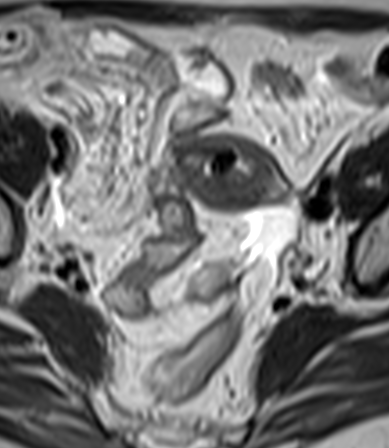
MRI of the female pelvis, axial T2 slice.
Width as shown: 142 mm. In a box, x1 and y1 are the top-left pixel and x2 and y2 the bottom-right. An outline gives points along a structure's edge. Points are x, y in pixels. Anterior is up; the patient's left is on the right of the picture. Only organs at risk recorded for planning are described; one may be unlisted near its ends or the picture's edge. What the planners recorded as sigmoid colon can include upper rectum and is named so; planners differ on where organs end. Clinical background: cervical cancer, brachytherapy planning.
Organs at risk on this image: the upper rectum/sigmoid. The upper rectum/sigmoid lies across the midline.
The upper rectum/sigmoid is seen at box x1=115 y1=197 x2=265 y2=401.